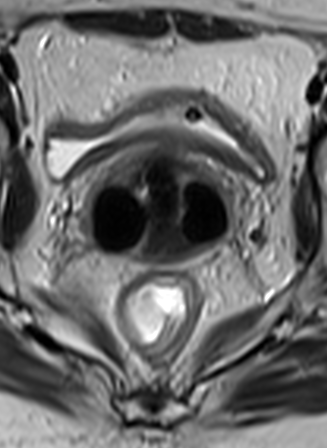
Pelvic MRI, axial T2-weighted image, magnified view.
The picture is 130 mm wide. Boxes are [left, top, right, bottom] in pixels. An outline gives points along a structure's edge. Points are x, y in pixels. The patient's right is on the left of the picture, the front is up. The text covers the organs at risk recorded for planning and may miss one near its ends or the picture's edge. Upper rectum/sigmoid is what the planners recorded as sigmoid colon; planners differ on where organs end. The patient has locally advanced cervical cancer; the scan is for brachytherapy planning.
The rectum is 3.4 x 3.8 cm in width and depth here.
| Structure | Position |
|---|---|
| bladder | outline 162,86 187,86 218,99 250,127 275,168 256,177 231,159 149,136 99,149 61,181 48,174 42,133 51,121 105,121 |
| rectum | outline 146,272 184,272 199,291 193,325 162,363 152,363 133,344 118,316 121,294 |